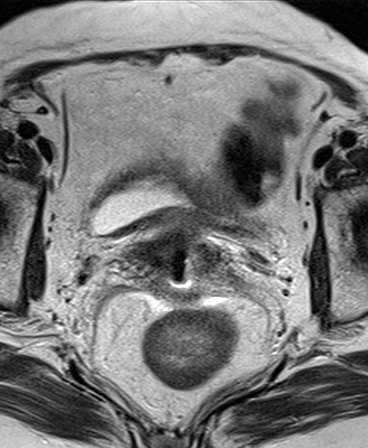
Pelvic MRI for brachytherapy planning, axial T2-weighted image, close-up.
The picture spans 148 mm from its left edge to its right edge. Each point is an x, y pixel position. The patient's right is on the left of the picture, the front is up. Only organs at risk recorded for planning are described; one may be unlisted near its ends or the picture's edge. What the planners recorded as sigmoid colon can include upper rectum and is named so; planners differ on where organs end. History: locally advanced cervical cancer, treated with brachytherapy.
The bladder measures 8.2 x 3.9 cm (width x depth). The rectum measures 3.9 x 3.3 cm (width x depth).
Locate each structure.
The bladder is seen at (134, 196).
The rectum lies at (185, 349).